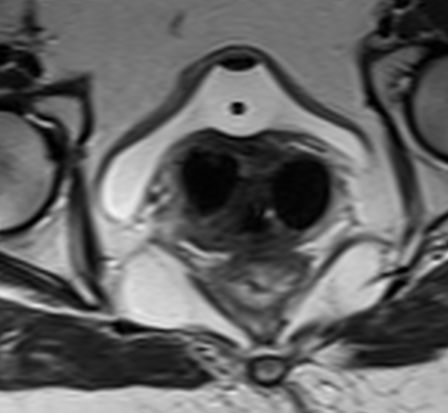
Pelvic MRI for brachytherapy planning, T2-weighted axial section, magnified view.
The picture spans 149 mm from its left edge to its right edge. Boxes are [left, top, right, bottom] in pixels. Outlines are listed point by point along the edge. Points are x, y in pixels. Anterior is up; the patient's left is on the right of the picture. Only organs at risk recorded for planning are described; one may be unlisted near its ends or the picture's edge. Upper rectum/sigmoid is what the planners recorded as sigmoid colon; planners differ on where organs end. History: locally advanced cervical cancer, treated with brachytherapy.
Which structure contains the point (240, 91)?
Bladder.
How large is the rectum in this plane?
The rectum measures 35 x 18 mm (width x depth).
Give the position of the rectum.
Box [202, 258, 306, 309].
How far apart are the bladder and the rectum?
A gap of 29 mm separates the bladder from the rectum on this image.
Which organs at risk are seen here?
Organs at risk on this slice: the bladder and the rectum.